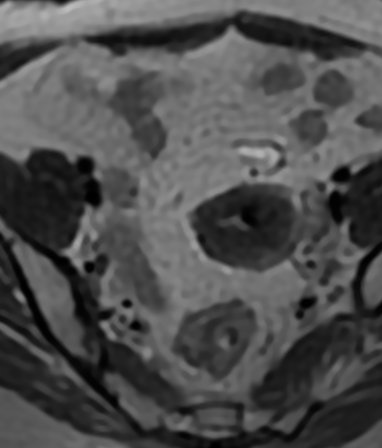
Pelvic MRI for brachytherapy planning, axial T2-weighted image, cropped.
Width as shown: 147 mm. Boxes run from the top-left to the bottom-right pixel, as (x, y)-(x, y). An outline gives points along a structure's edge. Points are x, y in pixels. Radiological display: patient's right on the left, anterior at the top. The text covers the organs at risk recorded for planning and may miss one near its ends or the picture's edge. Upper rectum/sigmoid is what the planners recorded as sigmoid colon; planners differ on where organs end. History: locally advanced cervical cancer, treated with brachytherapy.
This slice includes the upper rectum/sigmoid.
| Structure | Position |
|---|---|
| upper rectum/sigmoid | box (173, 299)-(252, 378) |